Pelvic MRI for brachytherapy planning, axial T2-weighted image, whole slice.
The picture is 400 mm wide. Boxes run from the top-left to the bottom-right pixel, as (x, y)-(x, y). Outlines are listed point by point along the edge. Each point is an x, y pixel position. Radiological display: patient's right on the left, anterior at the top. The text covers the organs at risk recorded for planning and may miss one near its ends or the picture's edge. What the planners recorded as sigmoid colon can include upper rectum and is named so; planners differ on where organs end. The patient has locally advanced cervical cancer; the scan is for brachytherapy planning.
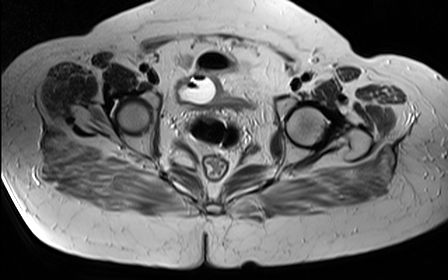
The slice passes near the widest part of the femoral heads. Organs at risk on this slice: the urinary bladder, the rectum and both femoral heads. The urinary bladder measures 6.6 x 5.4 cm (width x depth). The rectum measures 2.2 x 2.4 cm (width x depth).
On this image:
- Urinary bladder: outline (207, 49) (223, 49) (234, 58) (237, 63) (235, 70) (223, 76) (220, 84) (227, 91) (247, 98) (247, 105) (231, 108) (200, 107) (182, 102) (177, 98) (175, 86) (178, 80) (191, 72) (195, 59)
- Rectum: outline (210, 154) (213, 156) (217, 154) (221, 158) (226, 160) (227, 163) (227, 170) (223, 177) (219, 179) (212, 179) (205, 172) (203, 160) (205, 157)
- Right femoral head: outline (132, 102) (140, 102) (146, 108) (147, 115) (139, 129) (128, 132) (119, 125) (119, 111)
- Left femoral head: outline (305, 107) (317, 108) (324, 115) (325, 122) (319, 136) (314, 142) (298, 144) (289, 133) (289, 119) (300, 108)